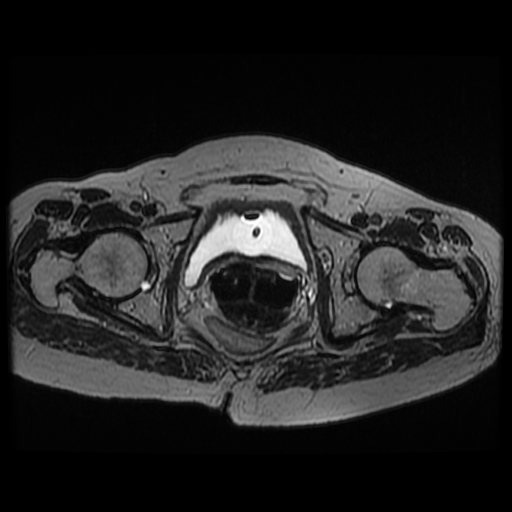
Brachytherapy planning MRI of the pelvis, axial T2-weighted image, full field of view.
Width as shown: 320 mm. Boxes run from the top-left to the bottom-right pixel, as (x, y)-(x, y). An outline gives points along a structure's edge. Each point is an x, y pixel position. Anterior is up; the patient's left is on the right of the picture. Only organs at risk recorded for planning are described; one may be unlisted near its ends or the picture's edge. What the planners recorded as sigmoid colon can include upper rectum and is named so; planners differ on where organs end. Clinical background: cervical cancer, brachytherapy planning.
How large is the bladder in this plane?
The urinary bladder measures 79 x 55 mm (width x depth).
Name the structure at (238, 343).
Rectum.
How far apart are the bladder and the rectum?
A gap of 20 mm separates the urinary bladder from the rectum on this image.
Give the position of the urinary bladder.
Outline (219, 200) (289, 203) (311, 261) (310, 270) (303, 272) (263, 254) (248, 256) (231, 252) (214, 262) (194, 286) (187, 286) (185, 269) (189, 255) (208, 211).
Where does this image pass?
Level: about 1 cm caudal to the center of the femoral heads.